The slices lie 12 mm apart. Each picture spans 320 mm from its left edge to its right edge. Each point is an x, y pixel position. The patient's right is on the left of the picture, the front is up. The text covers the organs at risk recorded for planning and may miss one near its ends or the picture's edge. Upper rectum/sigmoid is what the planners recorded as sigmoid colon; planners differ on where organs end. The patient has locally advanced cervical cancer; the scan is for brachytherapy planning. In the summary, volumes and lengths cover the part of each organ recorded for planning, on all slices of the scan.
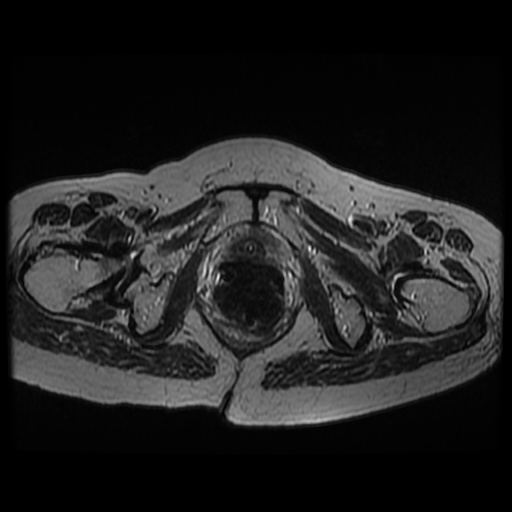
Pelvic MRI for brachytherapy planning: 8 axial T2-weighted images, ordered from caudal to cranial.
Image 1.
Level: about 2.5 cm caudal to the center of the femoral heads. Points: rectum (222, 325).
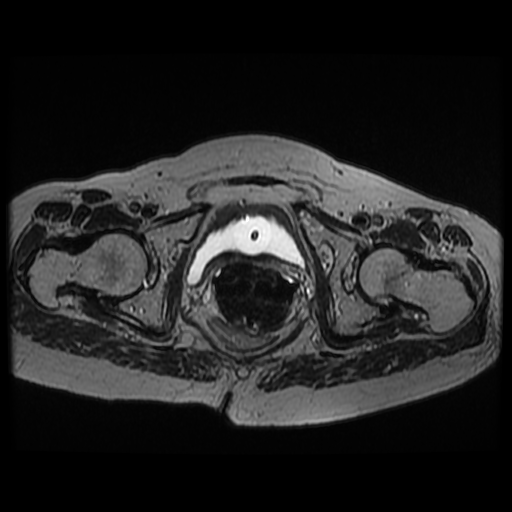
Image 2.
The slice passes about 1.5 cm caudal to the center of the femoral heads. Points: urinary bladder (248, 229), rectum (239, 343).
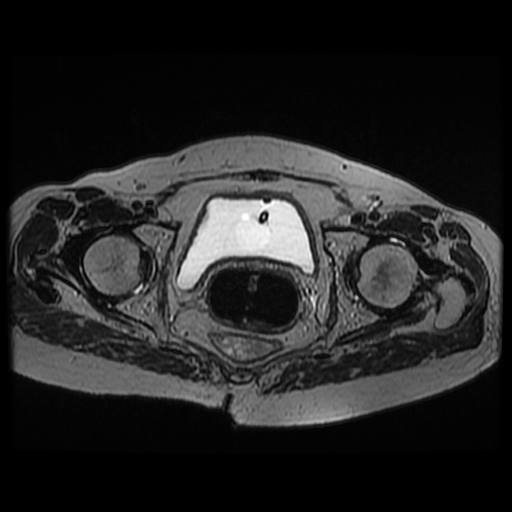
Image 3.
The slice passes near the center of the femoral heads. Points: urinary bladder (266, 224), rectum (241, 348), right femoral head (111, 264), left femoral head (387, 272). The rectum measures 46 x 21 mm (width x depth).
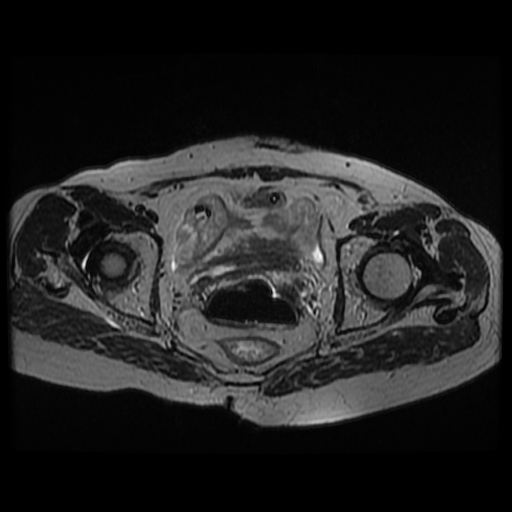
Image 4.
This image is taken about 1 cm above the center of the femoral heads. Points: urinary bladder (part 1) (247, 255), urinary bladder (part 2) (261, 198), rectum (244, 350), right femoral head (113, 265), left femoral head (386, 275). The urinary bladder appears as two separate parts on this slice.
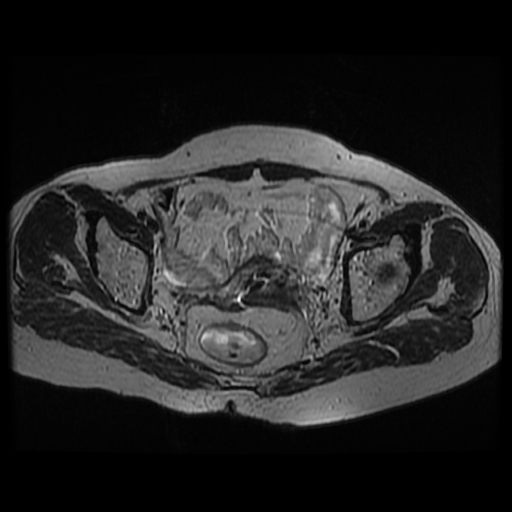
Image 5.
Level: about 2 cm above the center of the femoral heads. Points: rectum (236, 345).
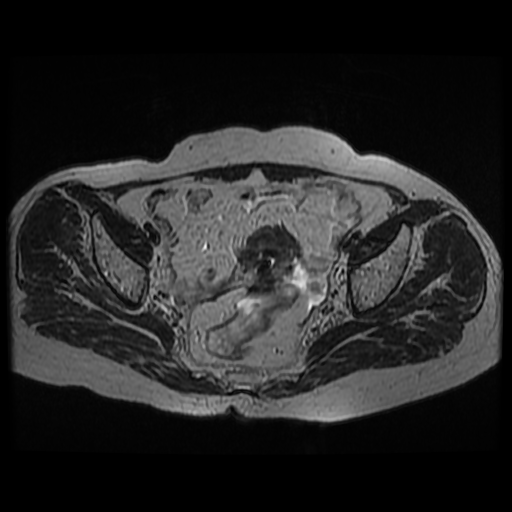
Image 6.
The slice passes about 3.5 cm above the center of the femoral heads. Points: upper rectum/sigmoid colon (254, 313). The upper rectum/sigmoid colon lies across the midline.
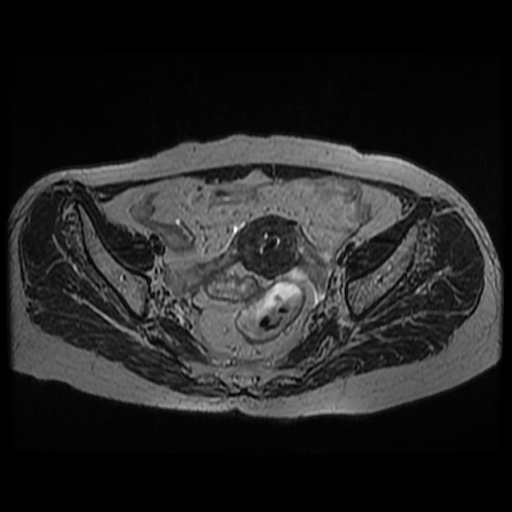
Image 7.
The slice passes about 4.5 cm above the center of the femoral heads. Points: upper rectum/sigmoid colon (267, 313).
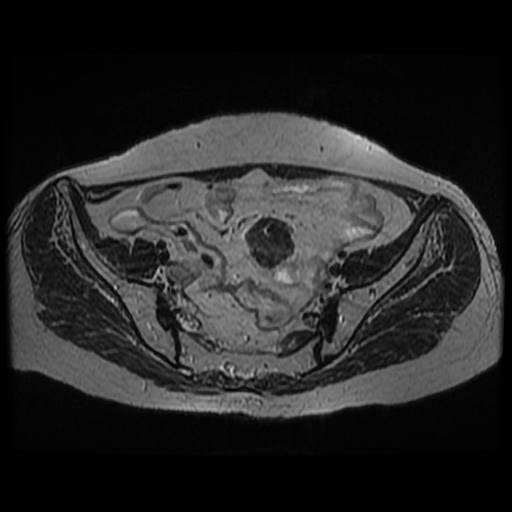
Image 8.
Level: about 6 cm above the center of the femoral heads. Points: upper rectum/sigmoid colon (271, 311). The upper rectum/sigmoid colon is seen across the midline.
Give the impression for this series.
The urinary bladder takes up about 89 mL and is 4.0 cm tall as recorded. The recorded part of the rectum is 5.7 cm tall, about 32 mL. Upper rectum/sigmoid colon, recorded part: about 35 mL over 3.3 cm in height. The rectum is deepest on image 5 (27 mm front to back). The femoral heads are widest near image 3.